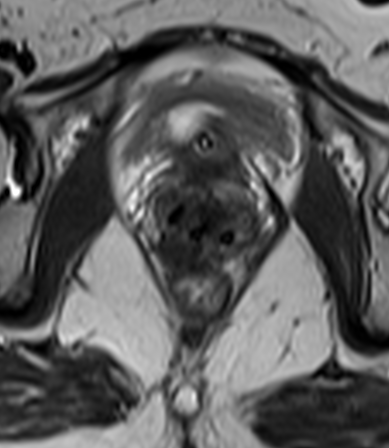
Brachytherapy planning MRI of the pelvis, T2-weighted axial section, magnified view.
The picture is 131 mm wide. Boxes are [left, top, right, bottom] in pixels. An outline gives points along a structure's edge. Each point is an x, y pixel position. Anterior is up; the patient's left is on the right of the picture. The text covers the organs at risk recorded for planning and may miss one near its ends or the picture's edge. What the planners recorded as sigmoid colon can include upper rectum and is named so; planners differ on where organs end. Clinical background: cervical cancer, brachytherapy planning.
The bladder is 5.7 x 2.4 cm in width and depth on this image.
[{"name": "bladder", "at": "outline 187,91 235,91 273,108 287,125 287,142 283,146 273,146 259,132 249,128 242,122 218,122 166,156 159,156 156,159 125,159 122,156 122,146 125,142 132,142"}, {"name": "rectum", "at": "outline 183,273 225,273 228,276 228,297 218,314 201,314 173,293 173,283"}]